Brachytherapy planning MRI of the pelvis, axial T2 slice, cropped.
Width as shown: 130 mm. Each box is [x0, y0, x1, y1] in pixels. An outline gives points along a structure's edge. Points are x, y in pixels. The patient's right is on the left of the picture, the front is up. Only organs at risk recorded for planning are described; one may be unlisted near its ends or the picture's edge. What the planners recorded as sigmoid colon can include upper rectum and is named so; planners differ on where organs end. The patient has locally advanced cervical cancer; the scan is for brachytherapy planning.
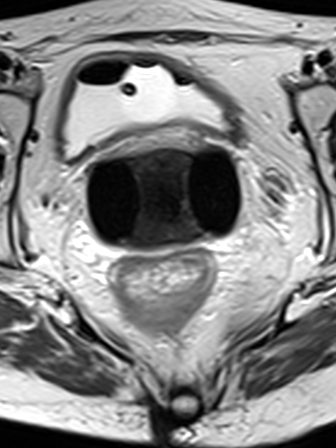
The urinary bladder measures 7.6 x 4.5 cm (width x depth). The rectum measures 4.3 x 3.4 cm (width x depth). A gap of 40 mm separates the urinary bladder from the rectum on this image.
The urinary bladder lies at outline 98,49 151,49 200,74 241,107 248,137 226,144 190,122 166,122 122,132 76,163 66,163 54,141 59,93 74,64.
Rectum: outline 192,248 217,260 217,277 200,309 166,333 139,326 107,282 112,263 122,256 168,256.